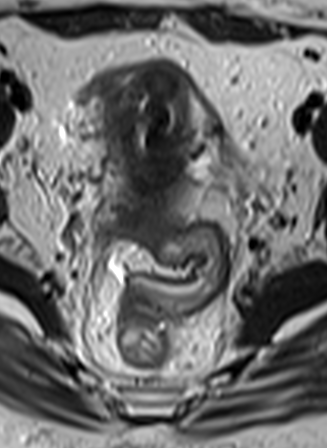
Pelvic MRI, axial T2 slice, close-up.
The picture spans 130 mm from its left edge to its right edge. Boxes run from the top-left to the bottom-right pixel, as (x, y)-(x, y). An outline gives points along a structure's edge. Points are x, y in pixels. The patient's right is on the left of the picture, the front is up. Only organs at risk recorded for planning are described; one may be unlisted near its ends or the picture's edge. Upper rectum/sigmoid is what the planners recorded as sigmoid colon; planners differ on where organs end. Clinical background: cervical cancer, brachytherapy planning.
The upper rectum/sigmoid is seen across the midline.
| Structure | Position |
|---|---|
| upper rectum/sigmoid | outline (193, 222) (212, 222) (222, 231) (228, 278) (218, 297) (196, 313) (181, 316) (165, 310) (168, 351) (152, 366) (127, 366) (118, 357) (127, 278) (133, 272) (181, 278) (190, 269) (168, 266) (155, 247) |